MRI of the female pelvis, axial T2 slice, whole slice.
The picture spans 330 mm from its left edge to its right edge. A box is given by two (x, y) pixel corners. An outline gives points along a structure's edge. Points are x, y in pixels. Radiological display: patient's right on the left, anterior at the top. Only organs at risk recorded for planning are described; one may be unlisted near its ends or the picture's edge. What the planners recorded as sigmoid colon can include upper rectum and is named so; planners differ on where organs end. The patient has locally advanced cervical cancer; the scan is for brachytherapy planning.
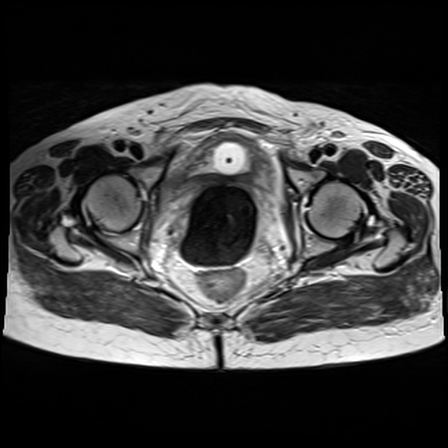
Level: near the widest part of the femoral heads. The bladder measures 7.6 x 4.3 cm (width x depth). The rectum is 3.7 x 2.8 cm in width and depth here. The bladder and the rectum lie 59 mm apart at their closest. In this plane the right femoral head is 4.3 cm across and the left 4.2 cm.
[{"name": "bladder", "at": "box (169, 132)-(272, 189)"}, {"name": "rectum", "at": "box (195, 266)-(244, 303)"}, {"name": "right femoral head", "at": "box (85, 175)-(140, 229)"}, {"name": "left femoral head", "at": "box (309, 183)-(360, 236)"}]